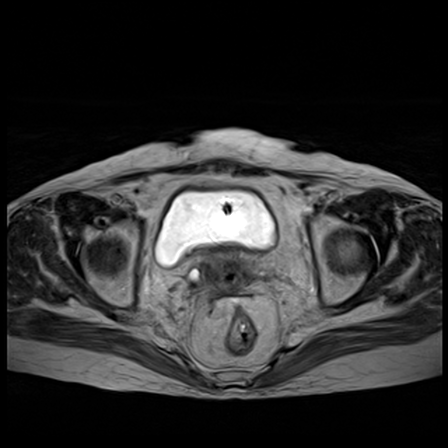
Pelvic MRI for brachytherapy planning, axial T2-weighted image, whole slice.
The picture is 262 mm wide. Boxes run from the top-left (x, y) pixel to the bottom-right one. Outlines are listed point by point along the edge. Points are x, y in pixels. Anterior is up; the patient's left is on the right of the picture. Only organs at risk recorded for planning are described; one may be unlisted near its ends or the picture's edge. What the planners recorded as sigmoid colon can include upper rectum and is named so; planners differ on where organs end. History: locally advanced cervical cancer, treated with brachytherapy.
Level: about 1.5 cm above the center of the femoral heads.
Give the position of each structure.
The bladder is seen at outline 188,182 258,191 277,224 275,245 266,249 207,247 177,265 158,265 154,248 160,212 177,188.
Rectum: outline 238,308 244,310 252,318 256,329 256,339 249,352 245,354 231,353 226,347 226,338 233,324 233,314.
Right femoral head: outline 104,237 109,237 115,240 122,244 126,249 125,262 118,270 112,273 94,272 88,261 88,249 91,242.
The left femoral head occupies outline 339,230 359,233 366,247 366,262 354,273 338,273 324,261 322,245 331,234.